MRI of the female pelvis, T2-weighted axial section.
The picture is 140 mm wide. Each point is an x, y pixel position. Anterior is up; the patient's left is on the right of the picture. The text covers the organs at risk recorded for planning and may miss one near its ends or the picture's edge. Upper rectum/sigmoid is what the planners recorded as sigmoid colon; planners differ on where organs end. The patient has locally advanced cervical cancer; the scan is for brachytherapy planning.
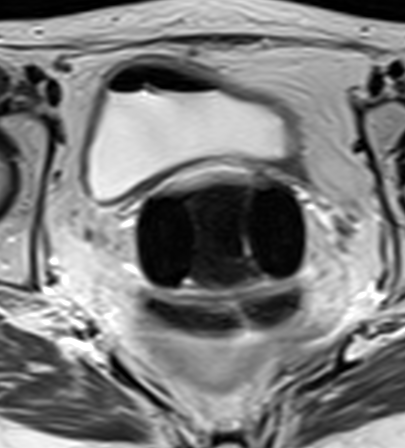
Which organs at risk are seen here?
Organs at risk on this image: the bladder and the rectum.
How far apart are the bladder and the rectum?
A gap of 33 mm separates the bladder from the rectum on this image.
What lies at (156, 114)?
Bladder.
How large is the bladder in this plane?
The bladder measures 77 x 52 mm (width x depth).
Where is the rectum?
(207, 344).